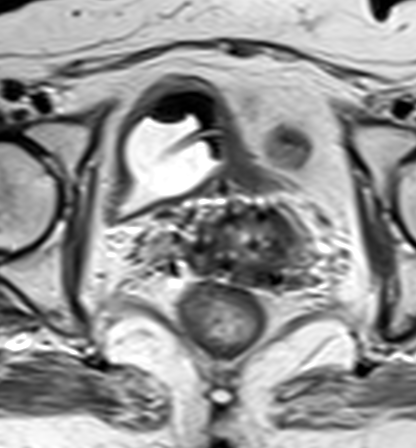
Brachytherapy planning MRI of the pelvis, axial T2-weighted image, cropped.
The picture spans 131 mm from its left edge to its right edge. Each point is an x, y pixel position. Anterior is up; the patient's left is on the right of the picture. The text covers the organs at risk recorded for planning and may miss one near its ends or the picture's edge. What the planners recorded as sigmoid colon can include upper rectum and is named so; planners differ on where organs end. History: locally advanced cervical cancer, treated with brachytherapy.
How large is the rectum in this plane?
The rectum measures 2.6 x 2.4 cm (width x depth).
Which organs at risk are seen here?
This slice includes the urinary bladder and the rectum.
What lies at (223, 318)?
Rectum.
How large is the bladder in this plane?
The urinary bladder is 5.4 x 4.7 cm in width and depth on this image.
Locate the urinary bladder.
(178, 137).